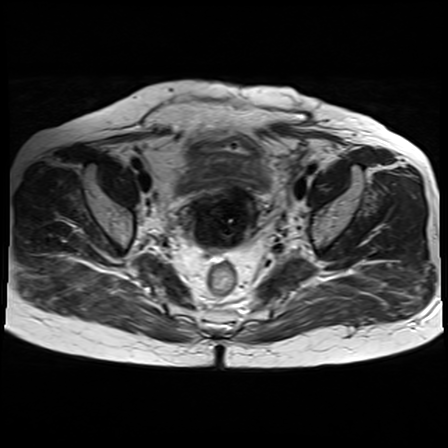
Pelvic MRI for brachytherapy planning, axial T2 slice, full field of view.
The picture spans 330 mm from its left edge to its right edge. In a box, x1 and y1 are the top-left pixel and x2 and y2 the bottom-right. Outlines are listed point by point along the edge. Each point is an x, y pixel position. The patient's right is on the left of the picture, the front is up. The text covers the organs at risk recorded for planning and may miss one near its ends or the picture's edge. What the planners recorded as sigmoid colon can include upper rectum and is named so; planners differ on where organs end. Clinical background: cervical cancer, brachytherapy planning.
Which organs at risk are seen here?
Organs at risk on this image: the bladder and the rectum.
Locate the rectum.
Box x1=207 y1=260 x2=236 y2=294.
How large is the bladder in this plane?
The bladder is 70 x 45 mm in width and depth on this image.
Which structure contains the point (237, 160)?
Bladder.
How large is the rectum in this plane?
The rectum measures 22 x 26 mm (width x depth).